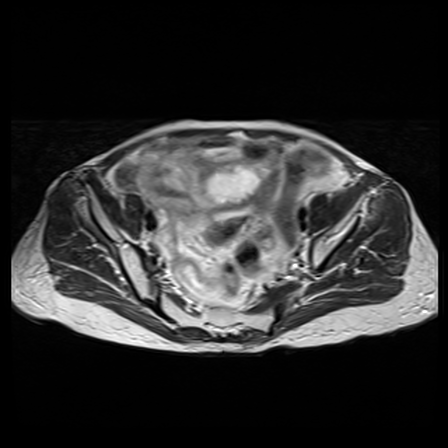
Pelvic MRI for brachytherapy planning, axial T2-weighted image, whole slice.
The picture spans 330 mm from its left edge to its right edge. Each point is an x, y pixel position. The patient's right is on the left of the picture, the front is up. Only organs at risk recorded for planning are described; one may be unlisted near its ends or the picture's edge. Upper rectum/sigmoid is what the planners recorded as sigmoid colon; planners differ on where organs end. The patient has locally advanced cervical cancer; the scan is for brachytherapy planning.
This image is taken about 5 cm above the center of the femoral heads. This slice includes the urinary bladder. The urinary bladder is 43 x 32 mm in width and depth on this image.
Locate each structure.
Urinary bladder: (231, 184).